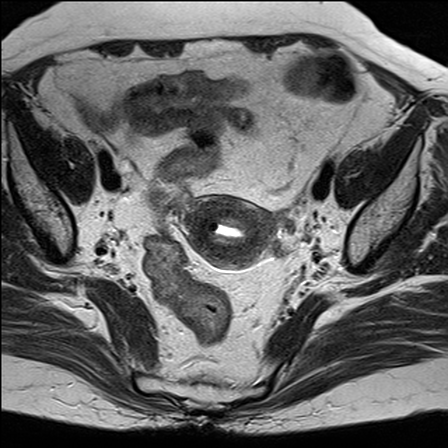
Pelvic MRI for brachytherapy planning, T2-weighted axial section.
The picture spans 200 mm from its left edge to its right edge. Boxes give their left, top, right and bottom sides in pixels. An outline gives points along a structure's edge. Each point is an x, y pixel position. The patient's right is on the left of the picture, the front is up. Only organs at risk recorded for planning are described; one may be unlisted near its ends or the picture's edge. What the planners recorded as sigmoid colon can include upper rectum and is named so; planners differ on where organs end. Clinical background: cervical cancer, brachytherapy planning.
The slice passes about 4 cm cranial to the center of the femoral heads.
[{"name": "upper rectum/sigmoid", "at": "box left=141, top=237, right=233, bottom=345"}]